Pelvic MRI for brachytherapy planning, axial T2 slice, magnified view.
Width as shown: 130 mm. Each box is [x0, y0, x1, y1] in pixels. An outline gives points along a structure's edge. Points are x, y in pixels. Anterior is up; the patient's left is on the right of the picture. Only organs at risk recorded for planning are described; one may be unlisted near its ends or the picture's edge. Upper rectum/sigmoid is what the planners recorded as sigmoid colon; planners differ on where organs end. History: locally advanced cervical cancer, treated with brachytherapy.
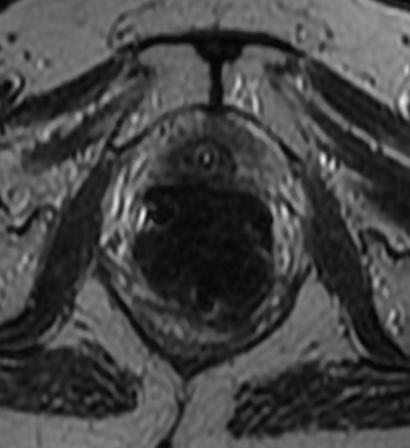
The rectum measures 3.4 x 1.5 cm (width x depth).
The rectum is seen at outline 143,297 151,297 162,306 190,316 231,320 237,324 239,334 231,342 212,342 182,338 158,330 143,320 135,310 137,301.